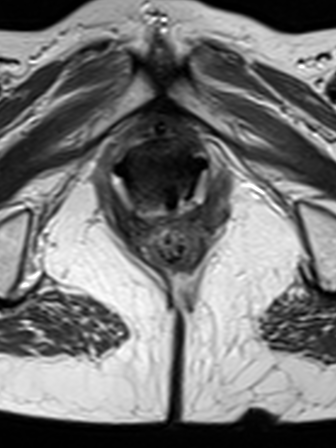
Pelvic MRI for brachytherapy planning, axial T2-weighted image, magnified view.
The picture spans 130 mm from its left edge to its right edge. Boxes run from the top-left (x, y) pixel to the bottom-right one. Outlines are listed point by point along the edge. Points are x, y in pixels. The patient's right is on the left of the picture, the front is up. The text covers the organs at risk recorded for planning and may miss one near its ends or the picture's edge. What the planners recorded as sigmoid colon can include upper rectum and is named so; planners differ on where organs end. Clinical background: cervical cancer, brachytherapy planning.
Organs at risk on this slice: the rectum. The rectum measures 28 x 19 mm (width x depth).
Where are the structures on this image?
The rectum occupies outline 195,214 202,214 207,219 207,224 195,253 188,260 168,260 156,253 137,234 137,229 141,224 146,226 156,222 188,219.